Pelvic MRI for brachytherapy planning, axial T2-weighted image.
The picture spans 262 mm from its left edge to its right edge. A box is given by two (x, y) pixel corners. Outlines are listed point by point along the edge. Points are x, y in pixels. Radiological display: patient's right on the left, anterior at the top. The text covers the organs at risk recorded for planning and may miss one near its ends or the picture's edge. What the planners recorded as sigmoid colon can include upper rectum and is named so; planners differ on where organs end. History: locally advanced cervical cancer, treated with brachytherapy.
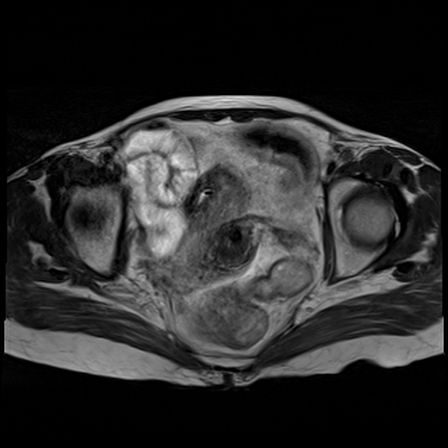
Level: about 1.5 cm cranial to the center of the femoral heads. The upper rectum/sigmoid colon is seen across the midline.
The bladder occupies box (185, 172)-(213, 215).
The upper rectum/sigmoid colon lies at outline (287, 258) (298, 258) (308, 262) (311, 277) (304, 286) (290, 294) (272, 297) (248, 294) (244, 298) (266, 312) (266, 329) (259, 340) (244, 346) (234, 346) (185, 331) (184, 318) (203, 293) (259, 277) (273, 265).
The left femoral head lies at box (347, 195)-(394, 241).